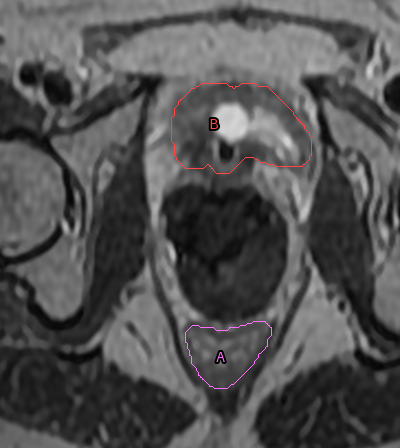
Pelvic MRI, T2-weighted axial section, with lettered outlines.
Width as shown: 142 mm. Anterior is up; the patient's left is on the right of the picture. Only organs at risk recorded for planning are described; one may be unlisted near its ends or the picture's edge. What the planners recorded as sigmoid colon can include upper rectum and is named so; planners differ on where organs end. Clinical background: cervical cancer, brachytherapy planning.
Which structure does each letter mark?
A: rectum
B: urinary bladder